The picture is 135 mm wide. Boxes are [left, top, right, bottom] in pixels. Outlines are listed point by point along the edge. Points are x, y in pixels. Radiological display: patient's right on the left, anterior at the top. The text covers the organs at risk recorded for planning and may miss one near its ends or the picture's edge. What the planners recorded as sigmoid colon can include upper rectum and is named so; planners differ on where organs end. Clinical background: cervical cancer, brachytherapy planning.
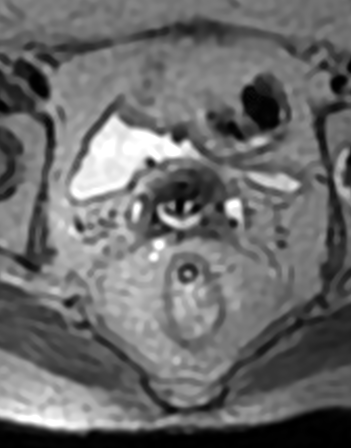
Pelvic MRI, axial T2-weighted image, close-up.
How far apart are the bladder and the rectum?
The bladder and the rectum lie 31 mm apart at their closest.
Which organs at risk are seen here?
This slice includes the bladder and the rectum.
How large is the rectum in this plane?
The rectum is 22 x 36 mm in width and depth here.
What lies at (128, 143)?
Bladder.
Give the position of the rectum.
Box [167, 253, 222, 346].